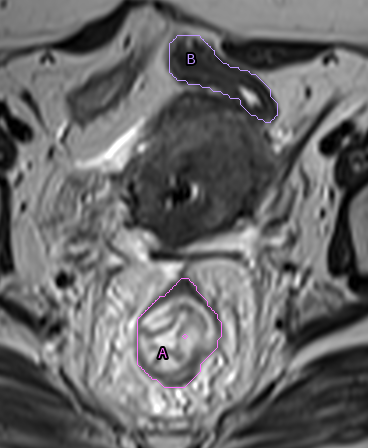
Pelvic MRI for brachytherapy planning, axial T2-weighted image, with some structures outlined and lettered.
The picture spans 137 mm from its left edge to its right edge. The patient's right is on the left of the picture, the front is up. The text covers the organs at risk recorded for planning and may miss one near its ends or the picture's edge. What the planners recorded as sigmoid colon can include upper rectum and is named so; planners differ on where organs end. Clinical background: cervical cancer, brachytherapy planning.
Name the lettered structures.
A: rectum
B: urinary bladder
The rectum is 32 x 41 mm in width and depth here.